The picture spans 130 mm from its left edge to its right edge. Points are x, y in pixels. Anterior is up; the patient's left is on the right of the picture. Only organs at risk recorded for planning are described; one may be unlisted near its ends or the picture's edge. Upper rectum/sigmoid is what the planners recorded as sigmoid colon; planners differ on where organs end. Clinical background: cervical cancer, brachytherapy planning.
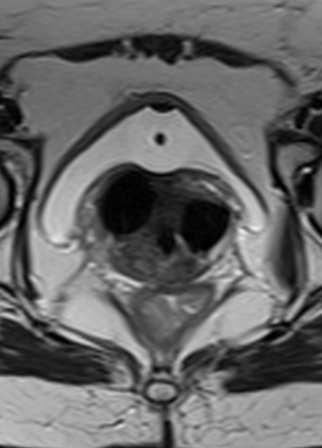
MRI of the female pelvis, T2-weighted axial section, magnified view.
The rectum measures 3.2 x 2.4 cm (width x depth).
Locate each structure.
The bladder is seen at (161, 132).
The rectum is seen at (164, 312).